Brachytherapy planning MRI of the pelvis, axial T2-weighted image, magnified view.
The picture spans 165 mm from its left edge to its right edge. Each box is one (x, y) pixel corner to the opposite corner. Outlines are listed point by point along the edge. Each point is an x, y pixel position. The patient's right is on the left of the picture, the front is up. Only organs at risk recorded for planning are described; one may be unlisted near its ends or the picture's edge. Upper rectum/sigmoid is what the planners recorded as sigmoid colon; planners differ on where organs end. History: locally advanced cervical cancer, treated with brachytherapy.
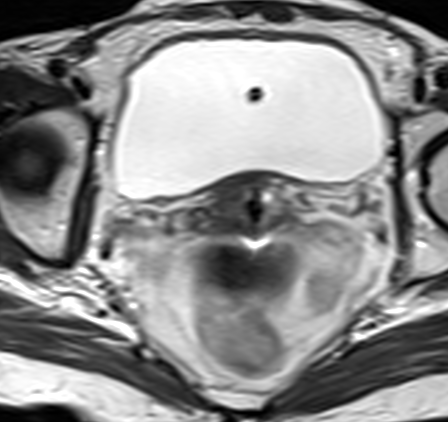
Organs at risk on this image: the bladder and the upper rectum/sigmoid. The bladder measures 100 x 64 mm (width x depth). The upper rectum/sigmoid is seen across the midline.
Positions:
- Bladder: box (115, 28) to (385, 200)
- Upper rectum/sigmoid: box (190, 238) to (298, 374)